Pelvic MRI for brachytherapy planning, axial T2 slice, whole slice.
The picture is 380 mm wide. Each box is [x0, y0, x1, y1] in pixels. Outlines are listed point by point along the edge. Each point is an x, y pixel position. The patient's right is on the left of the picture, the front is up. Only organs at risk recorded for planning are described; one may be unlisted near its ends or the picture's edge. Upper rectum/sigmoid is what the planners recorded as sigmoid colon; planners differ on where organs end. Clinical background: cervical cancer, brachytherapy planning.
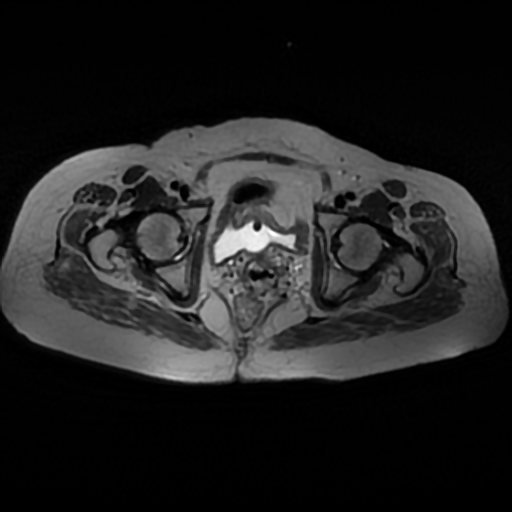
Level: near the widest part of the femoral heads. This slice includes the urinary bladder, the rectum and both femoral heads. The rectum is 21 x 27 mm in width and depth here. The urinary bladder and the rectum lie 27 mm apart at their closest.
The urinary bladder is seen at box [209, 178, 307, 264].
The rectum is seen at box [235, 294, 262, 329].
The right femoral head occupies box [136, 212, 179, 262].
The left femoral head lies at box [338, 224, 380, 268].